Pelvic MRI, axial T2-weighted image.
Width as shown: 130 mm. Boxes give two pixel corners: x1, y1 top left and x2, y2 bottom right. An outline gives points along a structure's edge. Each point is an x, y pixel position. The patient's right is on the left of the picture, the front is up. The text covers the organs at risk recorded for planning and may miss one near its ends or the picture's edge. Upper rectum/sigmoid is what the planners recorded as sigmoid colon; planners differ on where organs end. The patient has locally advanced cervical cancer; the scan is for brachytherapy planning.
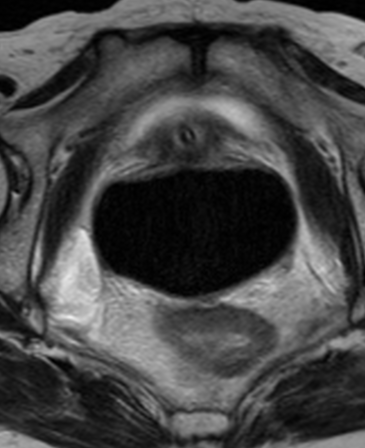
The rectum measures 4.4 x 2.4 cm (width x depth).
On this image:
- Urinary bladder: outline 159,89 235,91 265,120 269,127 269,134 263,141 254,141 229,125 188,114 184,118 168,120 152,129 134,147 123,147 116,141 116,134 125,125 134,107 150,91
- Rectum: outline 159,308 170,312 174,308 244,308 272,326 274,344 235,373 213,373 188,360 152,326 152,314